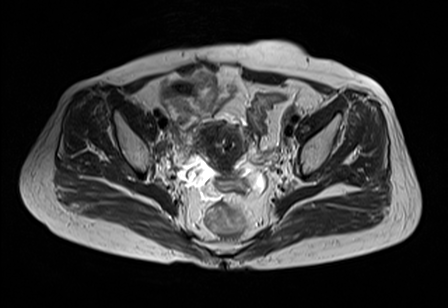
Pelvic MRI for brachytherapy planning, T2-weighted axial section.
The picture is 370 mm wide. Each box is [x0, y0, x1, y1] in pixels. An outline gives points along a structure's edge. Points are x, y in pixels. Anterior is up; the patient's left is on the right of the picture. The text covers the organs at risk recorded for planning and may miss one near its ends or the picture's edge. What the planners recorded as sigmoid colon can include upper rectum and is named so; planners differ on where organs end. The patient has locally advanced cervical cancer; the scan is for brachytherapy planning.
This image is taken about 3.5 cm cranial to the center of the femoral heads. The upper rectum/sigmoid colon lies across the midline.
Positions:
- Rectum: outline 220,199 230,207 242,212 248,217 247,224 235,233 223,234 209,228 203,223 205,210
- Upper rectum/sigmoid colon: outline 217,178 240,178 244,179 248,184 248,189 245,192 238,192 233,189 230,191 220,189 214,182